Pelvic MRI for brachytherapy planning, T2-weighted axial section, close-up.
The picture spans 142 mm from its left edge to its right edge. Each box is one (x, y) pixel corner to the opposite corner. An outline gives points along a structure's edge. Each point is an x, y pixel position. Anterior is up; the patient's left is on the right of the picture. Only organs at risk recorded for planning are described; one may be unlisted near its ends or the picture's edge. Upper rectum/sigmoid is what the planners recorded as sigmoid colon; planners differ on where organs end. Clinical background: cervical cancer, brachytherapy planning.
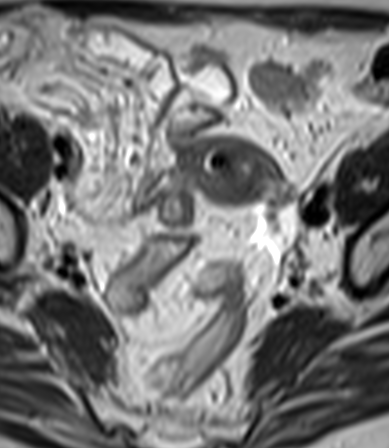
Organs at risk on this image: the upper rectum/sigmoid. This slice cuts the upper rectum/sigmoid in two places.
On this image:
- Upper rectum/sigmoid (part 1): outline 174,231 184,231 192,242 152,274 145,296 134,307 120,307 113,299 113,281 120,271 156,235
- Upper rectum/sigmoid (part 2): outline 210,263 235,263 242,271 242,314 235,339 192,389 184,393 159,389 152,382 152,371 163,360 174,364 181,360 217,317 217,299 199,296 192,289 192,281